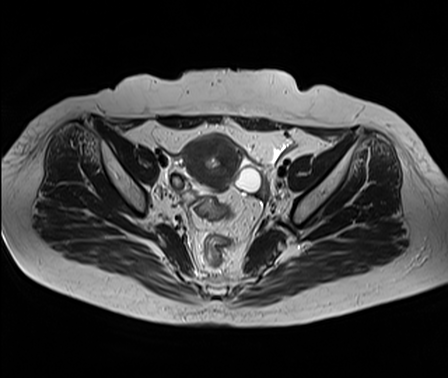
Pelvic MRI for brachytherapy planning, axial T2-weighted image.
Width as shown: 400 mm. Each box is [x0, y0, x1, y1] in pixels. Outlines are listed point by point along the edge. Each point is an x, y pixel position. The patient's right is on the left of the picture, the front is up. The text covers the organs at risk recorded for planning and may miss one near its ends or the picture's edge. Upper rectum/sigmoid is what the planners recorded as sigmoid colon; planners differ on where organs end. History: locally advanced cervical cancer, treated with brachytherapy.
This image is taken about 5 cm cranial to the center of the femoral heads. The upper rectum/sigmoid lies across the midline.
The upper rectum/sigmoid lies at box [204, 234, 234, 268].